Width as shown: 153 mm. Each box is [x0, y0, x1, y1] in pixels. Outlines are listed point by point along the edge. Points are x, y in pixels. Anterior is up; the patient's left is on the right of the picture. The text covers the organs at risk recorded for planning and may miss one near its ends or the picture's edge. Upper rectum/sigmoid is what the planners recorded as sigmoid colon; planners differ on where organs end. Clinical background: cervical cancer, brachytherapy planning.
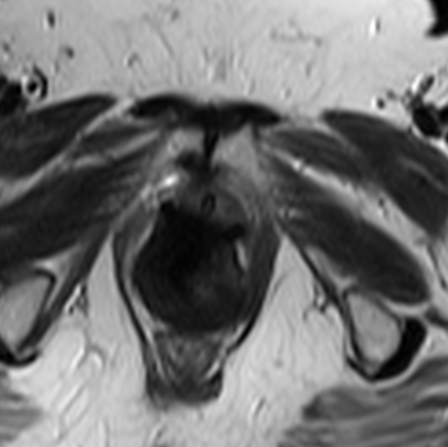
MRI of the female pelvis, axial T2 slice.
The rectum measures 18 x 12 mm (width x depth).
Rectum: outline 169,337 176,337 184,344 202,344 209,352 209,359 195,370 176,366 162,348.